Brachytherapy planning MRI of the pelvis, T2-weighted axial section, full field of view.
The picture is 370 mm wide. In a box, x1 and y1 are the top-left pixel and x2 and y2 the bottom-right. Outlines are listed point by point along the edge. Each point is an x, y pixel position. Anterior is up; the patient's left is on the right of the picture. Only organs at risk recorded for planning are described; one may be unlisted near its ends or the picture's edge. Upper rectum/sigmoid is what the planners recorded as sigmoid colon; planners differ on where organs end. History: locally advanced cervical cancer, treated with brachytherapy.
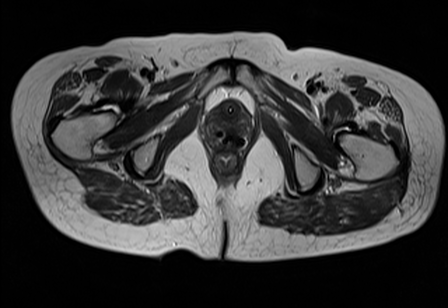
This image is taken about 2.5 cm below the center of the femoral heads. Organs at risk on this image: the rectum. The rectum is 1.5 x 1.3 cm in width and depth here.
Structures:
- Rectum: box x1=217 y1=153 x2=234 y2=167